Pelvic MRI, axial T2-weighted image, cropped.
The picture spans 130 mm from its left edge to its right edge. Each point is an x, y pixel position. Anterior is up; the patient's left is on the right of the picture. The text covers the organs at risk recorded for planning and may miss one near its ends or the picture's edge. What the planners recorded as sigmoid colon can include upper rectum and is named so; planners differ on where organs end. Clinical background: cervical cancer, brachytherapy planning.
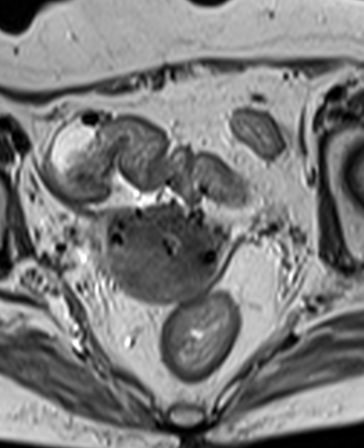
Organs at risk on this slice: the rectum. The rectum measures 2.8 x 3.3 cm (width x depth).
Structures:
- Rectum: (195, 340)